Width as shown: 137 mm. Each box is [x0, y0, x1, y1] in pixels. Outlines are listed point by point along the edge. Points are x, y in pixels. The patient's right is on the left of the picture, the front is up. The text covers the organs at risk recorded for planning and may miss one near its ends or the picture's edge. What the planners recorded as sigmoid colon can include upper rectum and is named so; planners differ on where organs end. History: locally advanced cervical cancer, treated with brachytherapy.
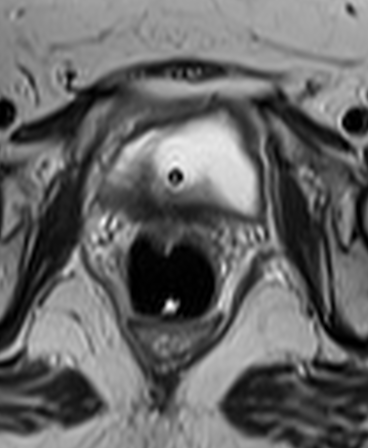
Brachytherapy planning MRI of the pelvis, T2-weighted axial section, cropped.
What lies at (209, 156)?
Urinary bladder.
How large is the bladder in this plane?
The urinary bladder is 59 x 41 mm in width and depth on this image.
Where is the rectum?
Outline 206,318 213,318 216,322 216,329 202,339 174,354 156,354 132,336 132,325 135,322 139,322 146,329 163,332 167,329 192,325.
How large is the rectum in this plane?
The rectum is 33 x 14 mm in width and depth here.
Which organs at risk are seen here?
Organs at risk on this slice: the urinary bladder and the rectum.